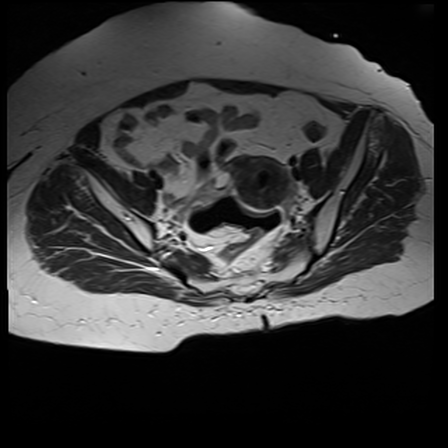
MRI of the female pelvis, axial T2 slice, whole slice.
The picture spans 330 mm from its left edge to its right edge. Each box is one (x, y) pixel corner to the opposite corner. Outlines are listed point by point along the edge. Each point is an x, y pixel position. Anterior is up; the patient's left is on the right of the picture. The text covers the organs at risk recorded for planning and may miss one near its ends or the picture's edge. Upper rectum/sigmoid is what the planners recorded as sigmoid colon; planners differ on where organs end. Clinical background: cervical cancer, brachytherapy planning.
The slice passes about 6 cm cranial to the center of the femoral heads. This slice includes the upper rectum/sigmoid. The upper rectum/sigmoid lies across the midline.
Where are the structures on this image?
The upper rectum/sigmoid is seen at outline 224,196 237,198 249,210 275,210 279,214 276,226 242,254 228,261 219,256 220,247 248,234 238,226 227,223 207,231 196,231 188,219 191,209 206,207.